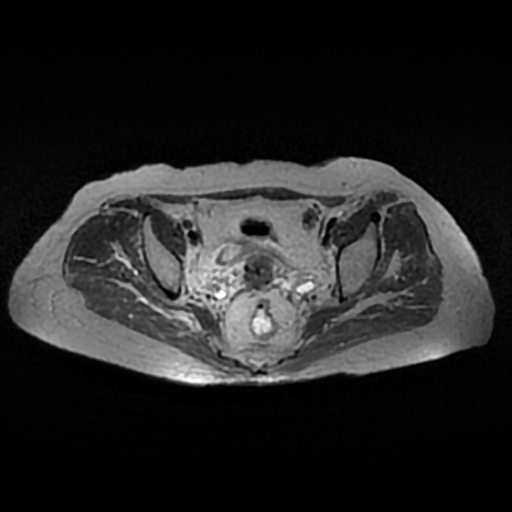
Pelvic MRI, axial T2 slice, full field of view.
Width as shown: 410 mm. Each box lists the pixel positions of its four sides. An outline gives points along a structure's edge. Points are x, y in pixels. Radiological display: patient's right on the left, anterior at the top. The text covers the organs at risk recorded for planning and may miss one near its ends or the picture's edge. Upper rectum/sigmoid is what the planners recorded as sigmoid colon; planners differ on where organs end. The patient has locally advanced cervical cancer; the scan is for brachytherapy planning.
Level: about 3 cm cranial to the center of the femoral heads. The urinary bladder is 2.2 x 1.8 cm in width and depth on this image.
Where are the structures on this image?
The urinary bladder occupies box left=216, top=244, right=242, bottom=265.
Rectum: box left=250, top=300, right=277, bottom=340.